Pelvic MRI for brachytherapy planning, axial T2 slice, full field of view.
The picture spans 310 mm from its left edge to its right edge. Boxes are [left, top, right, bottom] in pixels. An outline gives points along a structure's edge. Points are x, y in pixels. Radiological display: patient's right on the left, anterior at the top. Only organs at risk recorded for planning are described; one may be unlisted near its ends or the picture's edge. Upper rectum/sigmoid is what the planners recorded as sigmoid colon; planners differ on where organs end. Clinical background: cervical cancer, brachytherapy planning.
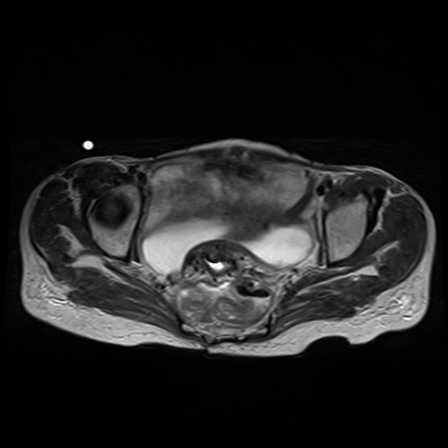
This image is taken about 2 cm cranial to the center of the femoral heads. Organs at risk on this image: the bladder, the upper rectum/sigmoid colon and the right femoral head. The upper rectum/sigmoid colon is seen across the midline.
The bladder occupies box [141, 214, 314, 273].
The upper rectum/sigmoid colon is seen at box [176, 281, 273, 322].
The right femoral head lies at box [97, 196, 126, 224].